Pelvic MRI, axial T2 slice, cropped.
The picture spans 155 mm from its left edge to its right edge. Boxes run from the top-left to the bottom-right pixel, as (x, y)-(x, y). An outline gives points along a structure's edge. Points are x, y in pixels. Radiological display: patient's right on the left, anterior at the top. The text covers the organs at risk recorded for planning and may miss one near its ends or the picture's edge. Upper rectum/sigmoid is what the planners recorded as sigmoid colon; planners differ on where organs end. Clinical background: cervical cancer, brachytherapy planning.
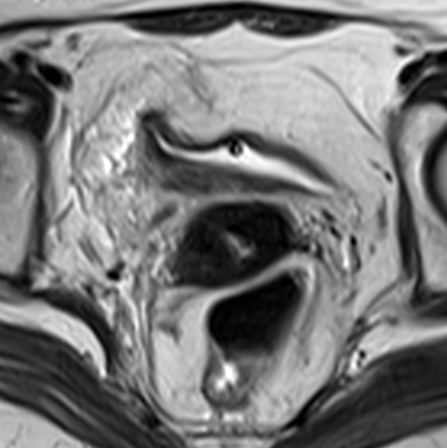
The rectum measures 41 x 49 mm (width x depth). A gap of 25 mm separates the urinary bladder from the rectum on this image.
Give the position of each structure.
The urinary bladder lies at outline (149, 111) (162, 111) (178, 133) (201, 143) (217, 143) (226, 130) (236, 130) (288, 146) (307, 156) (339, 191) (326, 197) (291, 188) (178, 188) (143, 152) (143, 117).
The rectum lies at outline (294, 268) (307, 268) (317, 278) (313, 304) (297, 342) (239, 403) (214, 407) (201, 384) (201, 323) (207, 310) (236, 291) (271, 281).